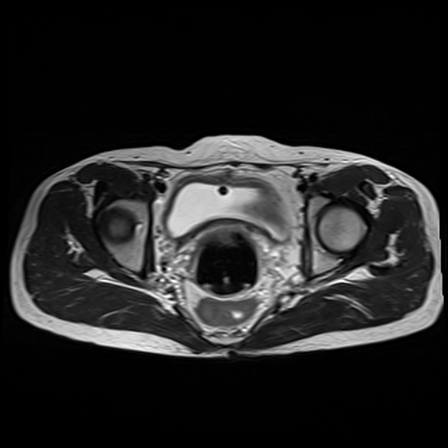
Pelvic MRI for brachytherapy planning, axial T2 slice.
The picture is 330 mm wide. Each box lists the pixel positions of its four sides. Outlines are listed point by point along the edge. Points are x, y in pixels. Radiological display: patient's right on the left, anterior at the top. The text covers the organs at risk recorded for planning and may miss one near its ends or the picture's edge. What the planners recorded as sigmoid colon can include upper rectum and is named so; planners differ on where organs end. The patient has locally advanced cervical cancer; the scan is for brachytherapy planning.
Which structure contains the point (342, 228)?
Left femoral head.
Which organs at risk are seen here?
Organs at risk on this image: the urinary bladder, the rectum and the left femoral head.
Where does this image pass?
The slice passes about 1.5 cm cranial to the center of the femoral heads.
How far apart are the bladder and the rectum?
The urinary bladder and the rectum lie 46 mm apart at their closest.
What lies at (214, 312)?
Rectum.
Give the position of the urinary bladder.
Outline (226, 171) (230, 171) (234, 178) (259, 178) (272, 186) (291, 216) (291, 233) (287, 238) (275, 240) (262, 228) (234, 217) (212, 219) (181, 238) (172, 238) (167, 233) (165, 210) (175, 185) (191, 175) (221, 175).